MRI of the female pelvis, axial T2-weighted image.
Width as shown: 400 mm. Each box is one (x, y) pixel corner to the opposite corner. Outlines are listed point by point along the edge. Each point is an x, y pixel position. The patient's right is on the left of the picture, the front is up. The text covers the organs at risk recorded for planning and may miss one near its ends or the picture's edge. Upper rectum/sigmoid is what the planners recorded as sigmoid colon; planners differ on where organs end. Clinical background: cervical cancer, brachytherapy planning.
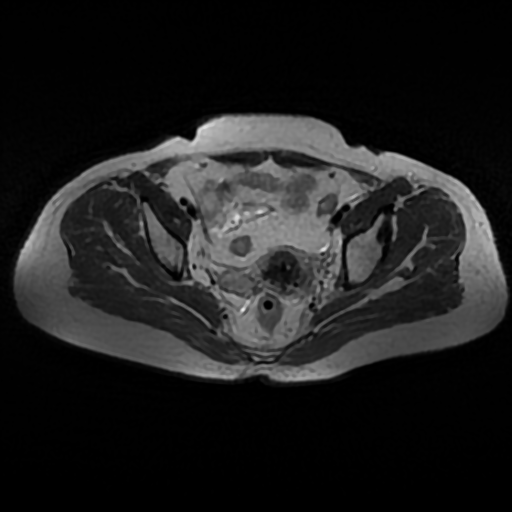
This image is taken about 2.5 cm cranial to the center of the femoral heads. Organs at risk on this slice: the rectum. The rectum measures 2.0 x 3.0 cm (width x depth).
The rectum lies at box (258, 294) to (282, 331).